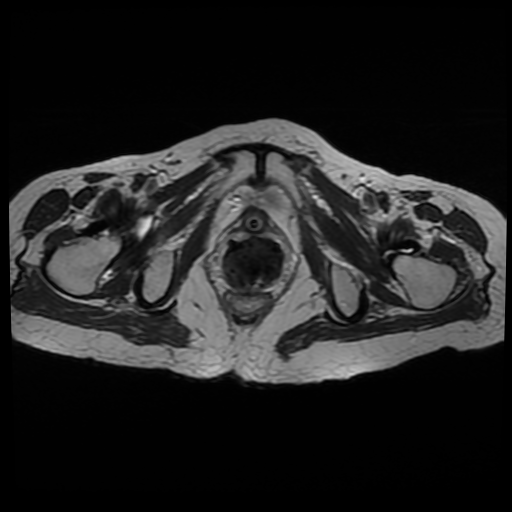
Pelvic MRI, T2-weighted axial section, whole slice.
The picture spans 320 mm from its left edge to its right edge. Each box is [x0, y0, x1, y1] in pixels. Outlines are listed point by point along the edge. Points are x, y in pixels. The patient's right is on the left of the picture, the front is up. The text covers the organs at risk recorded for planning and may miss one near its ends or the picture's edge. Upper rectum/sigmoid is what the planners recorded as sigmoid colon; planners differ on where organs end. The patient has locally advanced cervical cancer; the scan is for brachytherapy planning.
Level: about 2.5 cm caudal to the center of the femoral heads. This slice includes the rectum. The rectum measures 29 x 14 mm (width x depth).
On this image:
- Rectum: outline 229,291 233,292 234,294 235,293 269,293 271,294 272,299 267,306 258,311 252,313 242,313 235,310 227,303 226,294